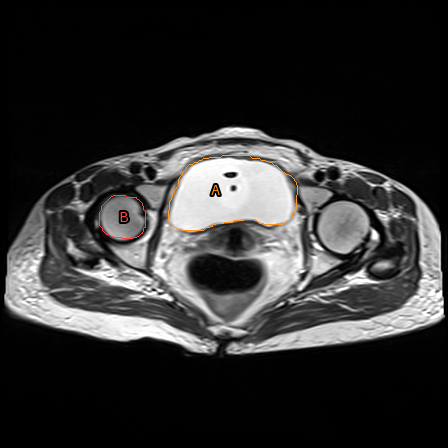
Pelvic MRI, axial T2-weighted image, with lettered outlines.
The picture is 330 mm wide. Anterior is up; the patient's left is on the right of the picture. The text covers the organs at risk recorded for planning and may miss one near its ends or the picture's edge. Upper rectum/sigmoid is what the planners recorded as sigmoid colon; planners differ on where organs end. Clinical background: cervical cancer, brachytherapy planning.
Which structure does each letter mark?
A: urinary bladder
B: right femoral head
Level: near the center of the femoral heads. A gap of 18 mm separates the urinary bladder from the rectum on this image.